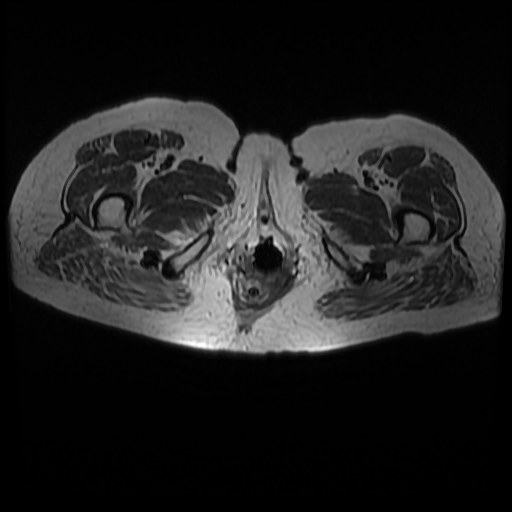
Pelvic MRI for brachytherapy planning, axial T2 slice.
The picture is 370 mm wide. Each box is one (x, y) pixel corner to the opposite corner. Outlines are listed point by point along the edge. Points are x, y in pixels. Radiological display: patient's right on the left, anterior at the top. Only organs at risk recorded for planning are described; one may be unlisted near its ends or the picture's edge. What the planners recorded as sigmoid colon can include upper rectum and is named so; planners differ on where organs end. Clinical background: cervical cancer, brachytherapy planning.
This image is taken about 5.5 cm caudal to the center of the femoral heads. The rectum measures 23 x 26 mm (width x depth).
The rectum occupies outline 241,269 244,270 249,279 256,277 267,286 269,290 267,300 256,304 249,304 241,299 238,292 238,272.